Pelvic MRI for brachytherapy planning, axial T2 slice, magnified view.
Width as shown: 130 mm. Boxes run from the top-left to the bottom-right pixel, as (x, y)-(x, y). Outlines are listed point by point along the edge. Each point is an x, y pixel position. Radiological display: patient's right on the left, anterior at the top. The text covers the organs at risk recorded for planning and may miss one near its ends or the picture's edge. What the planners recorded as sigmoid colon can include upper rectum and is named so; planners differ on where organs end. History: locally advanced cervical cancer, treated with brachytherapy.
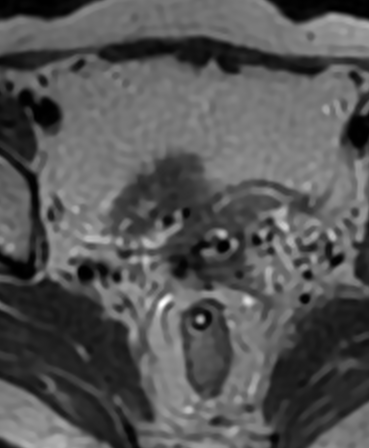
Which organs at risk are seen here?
Organs at risk on this image: the bladder and the rectum.
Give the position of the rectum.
Outline (202, 298) (214, 298) (224, 306) (222, 322) (230, 342) (226, 374) (212, 394) (192, 388) (182, 364) (182, 314).
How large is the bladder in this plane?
The bladder is 35 x 30 mm in width and depth on this image.
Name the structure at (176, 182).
Bladder.
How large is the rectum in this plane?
The rectum is 18 x 34 mm in width and depth here.